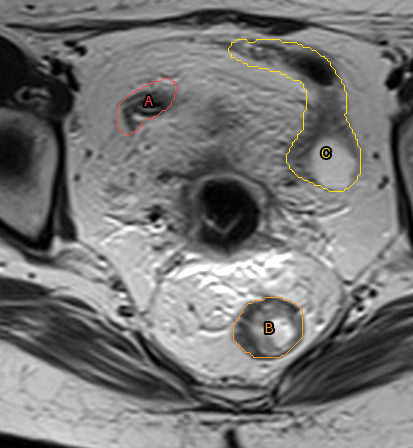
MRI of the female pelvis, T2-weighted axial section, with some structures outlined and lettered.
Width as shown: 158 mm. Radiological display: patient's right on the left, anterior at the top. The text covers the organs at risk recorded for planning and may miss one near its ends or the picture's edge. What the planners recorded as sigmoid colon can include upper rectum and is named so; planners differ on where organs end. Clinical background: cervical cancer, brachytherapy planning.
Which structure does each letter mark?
A: urinary bladder
B: rectum
C: urinary bladder
A gap of 45 mm separates the urinary bladder from the rectum on this image. This slice cuts the urinary bladder in two places.